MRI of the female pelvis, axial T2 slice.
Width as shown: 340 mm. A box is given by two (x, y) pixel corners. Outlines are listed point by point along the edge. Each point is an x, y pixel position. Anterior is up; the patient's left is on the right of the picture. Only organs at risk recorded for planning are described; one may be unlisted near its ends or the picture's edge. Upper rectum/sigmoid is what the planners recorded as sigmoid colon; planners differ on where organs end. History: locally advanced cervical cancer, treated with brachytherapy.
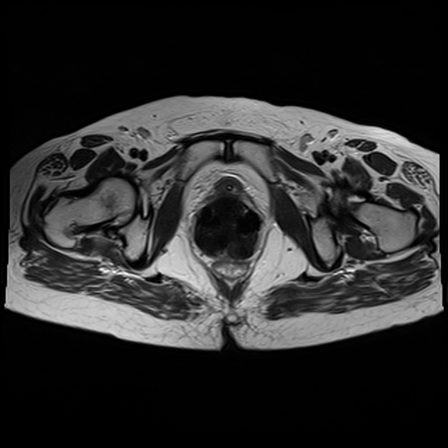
The slice passes about 2.5 cm caudal to the center of the femoral heads. Organs at risk on this image: the rectum. The rectum measures 2.7 x 1.2 cm (width x depth).
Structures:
- Rectum: box (214, 262)-(248, 276)